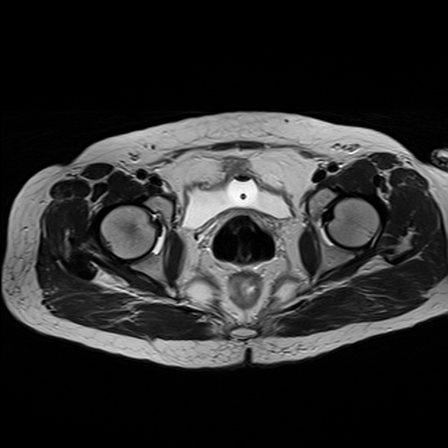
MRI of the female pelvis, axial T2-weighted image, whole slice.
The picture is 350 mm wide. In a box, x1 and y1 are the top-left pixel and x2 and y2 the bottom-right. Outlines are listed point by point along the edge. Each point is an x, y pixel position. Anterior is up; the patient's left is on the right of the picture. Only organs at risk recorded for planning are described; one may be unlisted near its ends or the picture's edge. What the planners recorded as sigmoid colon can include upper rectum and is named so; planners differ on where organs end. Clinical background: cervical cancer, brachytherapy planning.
Level: about 0.5 cm above the center of the femoral heads. A gap of 44 mm separates the bladder from the rectum on this image.
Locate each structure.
Bladder: box x1=181 y1=157 x2=293 y2=229.
The rectum lies at box x1=227 y1=270 x2=262 y2=308.
The right femoral head lies at box x1=101 y1=206 x2=156 y2=258.
The left femoral head lies at box x1=329 y1=199 x2=378 y2=245.